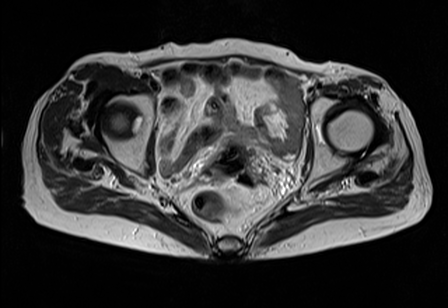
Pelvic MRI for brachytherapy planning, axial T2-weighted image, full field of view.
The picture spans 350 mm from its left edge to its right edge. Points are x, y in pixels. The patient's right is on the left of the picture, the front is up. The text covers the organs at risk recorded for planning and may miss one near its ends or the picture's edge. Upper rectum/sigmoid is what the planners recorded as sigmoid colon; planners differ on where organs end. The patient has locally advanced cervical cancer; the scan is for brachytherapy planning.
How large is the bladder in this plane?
The urinary bladder is 1.4 x 1.3 cm in width and depth on this image.
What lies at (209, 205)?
Rectum.
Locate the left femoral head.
(349, 130).
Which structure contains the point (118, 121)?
Right femoral head.
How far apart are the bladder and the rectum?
A gap of 60 mm separates the urinary bladder from the rectum on this image.
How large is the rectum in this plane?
The rectum measures 2.6 x 2.6 cm (width x depth).